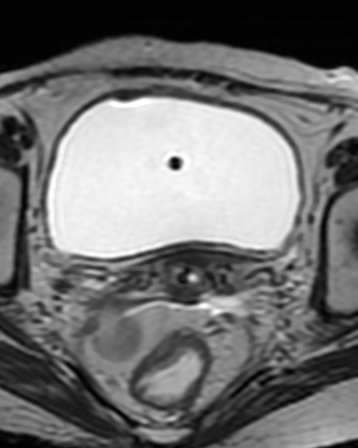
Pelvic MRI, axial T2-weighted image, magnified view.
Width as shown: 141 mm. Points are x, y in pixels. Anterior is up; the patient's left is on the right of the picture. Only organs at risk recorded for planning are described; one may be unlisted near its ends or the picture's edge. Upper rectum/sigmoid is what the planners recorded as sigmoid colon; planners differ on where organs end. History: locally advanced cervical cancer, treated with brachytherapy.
The urinary bladder is 10.2 x 6.9 cm in width and depth on this image. The rectum is 3.2 x 3.4 cm in width and depth here.
[{"name": "urinary bladder", "at": "(136, 172)"}, {"name": "rectum", "at": "(171, 378)"}]